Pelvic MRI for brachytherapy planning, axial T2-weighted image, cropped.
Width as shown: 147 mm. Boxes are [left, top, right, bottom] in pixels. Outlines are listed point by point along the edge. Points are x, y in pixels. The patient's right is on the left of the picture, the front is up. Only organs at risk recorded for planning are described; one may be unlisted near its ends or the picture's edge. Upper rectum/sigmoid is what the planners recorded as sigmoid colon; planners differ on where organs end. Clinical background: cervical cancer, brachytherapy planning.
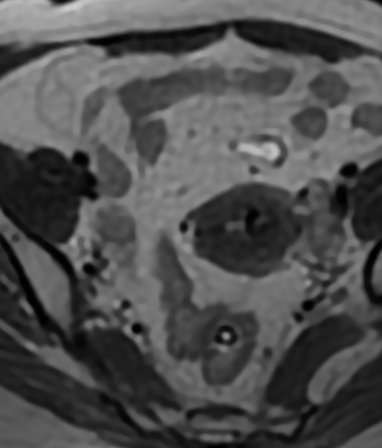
Organs at risk on this image: the upper rectum/sigmoid. The upper rectum/sigmoid lies across the midline.
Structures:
- Upper rectum/sigmoid: outline 161,233 188,275 190,300 196,306 218,304 233,314 251,314 255,318 249,359 227,381 210,383 204,377 200,357 178,357 172,351 172,312 161,296 157,261 157,237